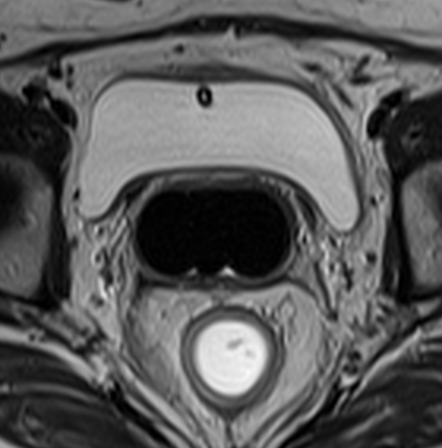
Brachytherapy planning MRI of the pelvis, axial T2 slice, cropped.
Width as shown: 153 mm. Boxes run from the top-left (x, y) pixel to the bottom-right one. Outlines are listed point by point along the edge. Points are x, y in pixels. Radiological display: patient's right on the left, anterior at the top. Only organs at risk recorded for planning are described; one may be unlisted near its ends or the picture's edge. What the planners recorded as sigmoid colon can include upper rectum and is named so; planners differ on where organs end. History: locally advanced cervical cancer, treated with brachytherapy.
Organs at risk on this image: the urinary bladder and the rectum.
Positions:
- Urinary bladder: box (76, 63) to (365, 230)
- Rectum: box (183, 306) to (280, 406)